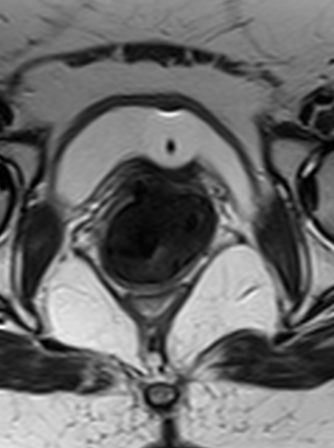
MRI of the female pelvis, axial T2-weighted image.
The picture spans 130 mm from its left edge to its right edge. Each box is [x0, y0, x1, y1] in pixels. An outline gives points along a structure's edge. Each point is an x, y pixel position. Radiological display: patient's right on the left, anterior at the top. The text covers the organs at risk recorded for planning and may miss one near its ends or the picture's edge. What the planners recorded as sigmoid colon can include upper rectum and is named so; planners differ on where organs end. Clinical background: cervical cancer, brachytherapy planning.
The bladder and the rectum lie 36 mm apart at their closest.
The bladder is seen at box [51, 90, 260, 221].
The rectum occupies box [126, 287, 184, 319].